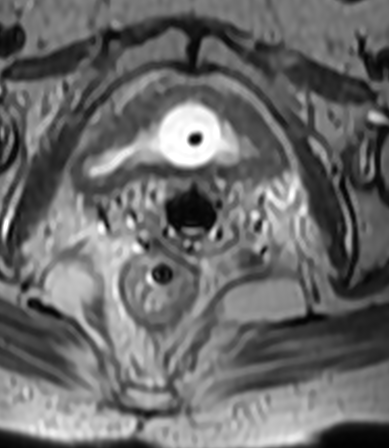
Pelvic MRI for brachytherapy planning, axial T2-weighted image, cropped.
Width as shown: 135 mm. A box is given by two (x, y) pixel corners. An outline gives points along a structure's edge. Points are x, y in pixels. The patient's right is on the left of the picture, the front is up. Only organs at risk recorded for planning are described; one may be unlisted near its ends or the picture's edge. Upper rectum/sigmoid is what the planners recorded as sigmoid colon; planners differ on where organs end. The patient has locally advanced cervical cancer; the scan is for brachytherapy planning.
This slice includes the bladder and the rectum. The bladder measures 74 x 39 mm (width x depth). The bladder and the rectum lie 23 mm apart at their closest.
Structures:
- Bladder: outline (157, 80) (204, 82) (246, 105) (281, 140) (281, 169) (265, 177) (232, 177) (215, 169) (152, 171) (117, 186) (78, 188) (73, 169) (96, 132) (130, 94)
- Rectum: outline (152, 242) (190, 261) (198, 271) (196, 302) (175, 327) (146, 327) (130, 315) (121, 300) (123, 269)